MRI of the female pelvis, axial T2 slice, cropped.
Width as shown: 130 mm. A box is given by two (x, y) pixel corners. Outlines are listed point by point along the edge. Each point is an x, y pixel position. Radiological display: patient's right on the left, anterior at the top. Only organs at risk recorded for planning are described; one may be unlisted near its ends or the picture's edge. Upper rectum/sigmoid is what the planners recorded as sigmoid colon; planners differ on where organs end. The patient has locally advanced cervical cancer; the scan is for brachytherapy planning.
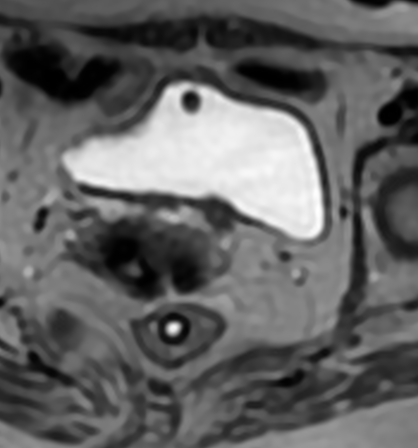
Organs at risk on this slice: the bladder and the rectum. The rectum measures 27 x 20 mm (width x depth).
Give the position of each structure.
The bladder lies at box (57, 67)-(326, 243).
The rectum occupies box (134, 303)-(221, 367).